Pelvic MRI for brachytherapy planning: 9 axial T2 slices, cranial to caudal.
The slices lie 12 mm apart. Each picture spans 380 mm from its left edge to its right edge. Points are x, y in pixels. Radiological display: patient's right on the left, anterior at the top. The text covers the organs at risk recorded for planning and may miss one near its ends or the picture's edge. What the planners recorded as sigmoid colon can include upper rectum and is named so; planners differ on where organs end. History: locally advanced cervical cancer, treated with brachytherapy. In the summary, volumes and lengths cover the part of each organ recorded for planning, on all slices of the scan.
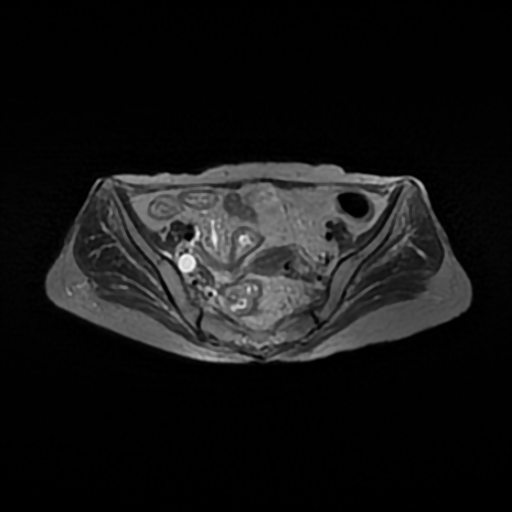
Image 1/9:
The slice passes about 5 cm cranial to the center of the femoral heads. Points: upper rectum/sigmoid colon (244, 295). The upper rectum/sigmoid colon is seen to the patient's right of the midline.
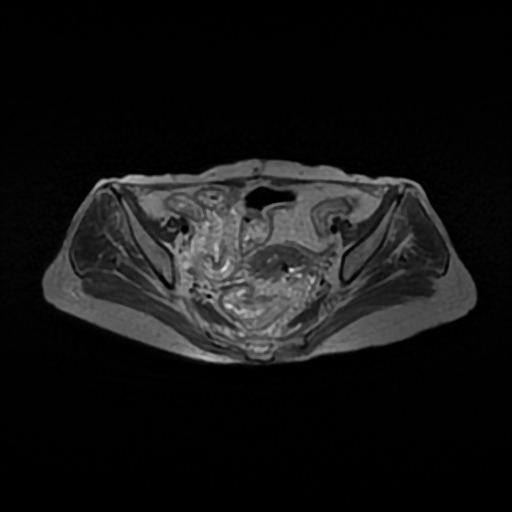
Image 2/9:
Level: about 4 cm cranial to the center of the femoral heads. Points: upper rectum/sigmoid colon (238, 299). The upper rectum/sigmoid colon is seen across the midline.
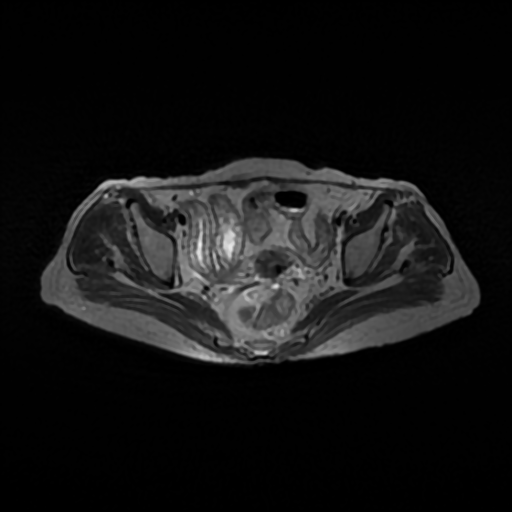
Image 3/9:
The slice passes about 3 cm above the center of the femoral heads. Points: rectum (263, 315).
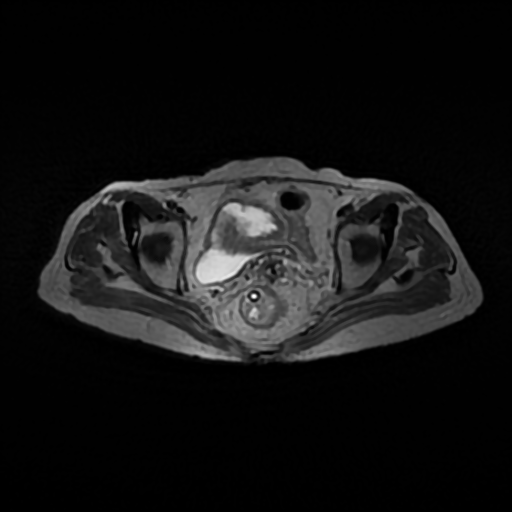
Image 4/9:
The slice passes about 1.5 cm cranial to the center of the femoral heads. Points: urinary bladder (229, 246), rectum (260, 311). The urinary bladder measures 8.0 x 6.4 cm (width x depth).
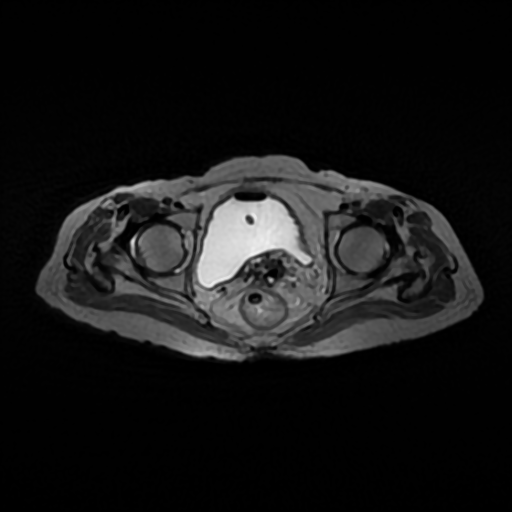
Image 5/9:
Level: near the center of the femoral heads. Points: urinary bladder (244, 222), rectum (262, 308), right femoral head (160, 247), left femoral head (367, 244). On this section the femoral heads are 3.7 cm (right) and 3.6 cm (left) across.
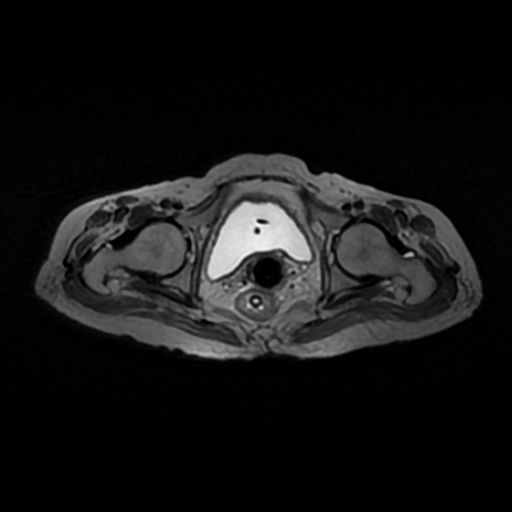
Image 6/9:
The slice passes about 1 cm caudal to the center of the femoral heads. Points: urinary bladder (256, 224), rectum (261, 305). The urinary bladder and the rectum lie 18 mm apart at their closest.
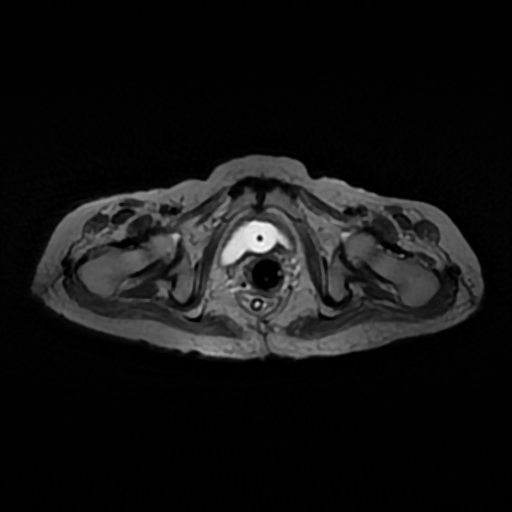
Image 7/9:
The slice passes about 2 cm caudal to the center of the femoral heads. Points: urinary bladder (256, 235), rectum (261, 305).
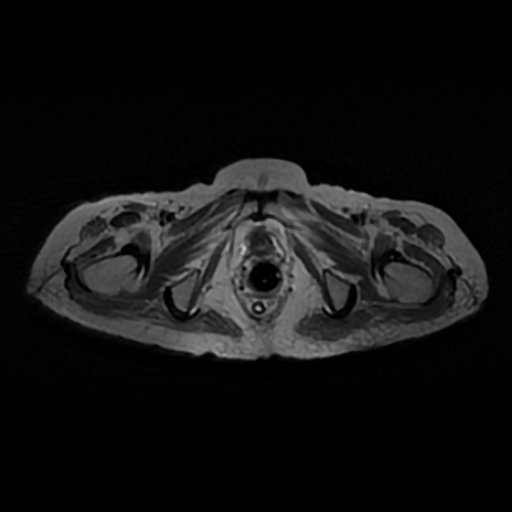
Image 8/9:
Level: about 3 cm below the center of the femoral heads. Points: rectum (257, 306).
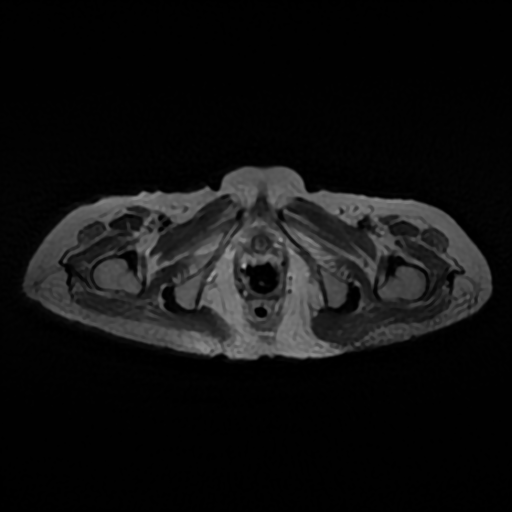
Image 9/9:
The slice passes about 4.5 cm below the center of the femoral heads. Points: rectum (261, 309). The rectum measures 2.4 x 1.9 cm (width x depth).
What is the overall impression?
The urinary bladder takes up about 131 mL and is 4.8 cm tall as recorded. The recorded part of the rectum is 8.4 cm tall, about 51 mL. The recorded part of the upper rectum/sigmoid colon is 2.4 cm tall, about 23 mL. The rectum is deepest on image 4 (32 mm front to back). The femoral heads are widest near image 5.